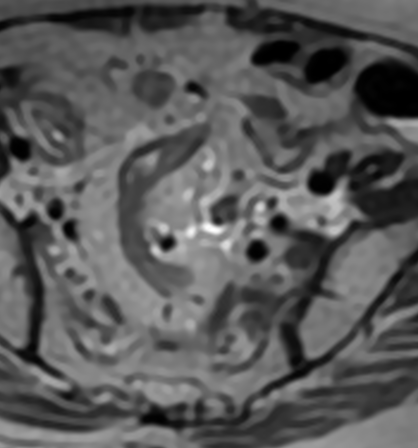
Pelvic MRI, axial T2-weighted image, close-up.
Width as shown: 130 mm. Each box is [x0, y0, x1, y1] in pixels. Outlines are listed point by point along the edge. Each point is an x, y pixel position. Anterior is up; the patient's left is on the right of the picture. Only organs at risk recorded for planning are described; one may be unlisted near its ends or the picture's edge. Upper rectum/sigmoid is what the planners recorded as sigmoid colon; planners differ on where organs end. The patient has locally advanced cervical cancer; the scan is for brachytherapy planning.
This slice includes the upper rectum/sigmoid.
The upper rectum/sigmoid is seen at outline 194,123 204,125 206,130 197,151 187,161 158,173 142,192 137,225 146,247 170,261 187,266 192,273 189,285 182,290 173,295 158,295 142,283 123,254 120,178 127,158 146,139 180,132.